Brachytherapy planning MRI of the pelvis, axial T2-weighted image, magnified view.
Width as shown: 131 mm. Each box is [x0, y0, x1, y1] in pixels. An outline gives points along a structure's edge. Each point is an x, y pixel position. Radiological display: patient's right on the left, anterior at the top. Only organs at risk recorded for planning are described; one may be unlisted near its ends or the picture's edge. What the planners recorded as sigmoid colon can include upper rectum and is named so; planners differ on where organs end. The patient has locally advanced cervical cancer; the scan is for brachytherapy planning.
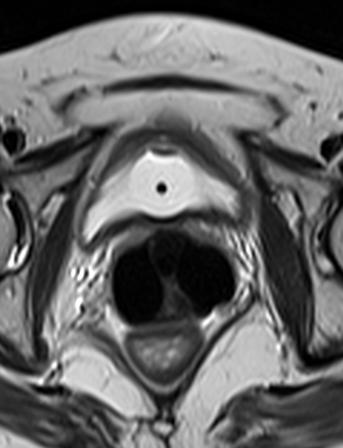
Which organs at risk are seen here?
Organs at risk on this image: the urinary bladder and the rectum.
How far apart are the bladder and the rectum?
The urinary bladder and the rectum lie 38 mm apart at their closest.
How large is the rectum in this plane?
The rectum measures 3.0 x 2.1 cm (width x depth).
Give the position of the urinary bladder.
Outline 161,115 184,121 213,147 247,193 247,210 239,218 204,216 190,207 176,216 135,213 107,224 84,244 78,239 84,210 118,141 133,127.
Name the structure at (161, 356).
Rectum.